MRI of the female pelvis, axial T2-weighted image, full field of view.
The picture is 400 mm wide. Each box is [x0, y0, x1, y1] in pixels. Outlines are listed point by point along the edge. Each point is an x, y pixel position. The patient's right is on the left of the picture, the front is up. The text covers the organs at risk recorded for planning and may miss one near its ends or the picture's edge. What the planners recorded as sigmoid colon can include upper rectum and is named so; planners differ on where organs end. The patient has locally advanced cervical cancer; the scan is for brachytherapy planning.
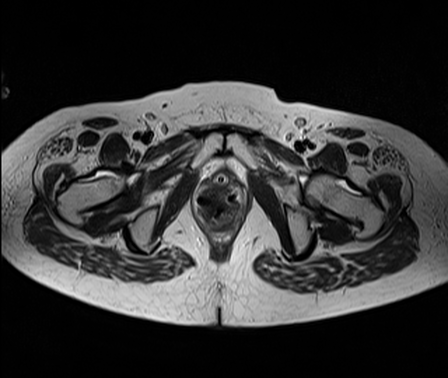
The slice passes about 2 cm below the center of the femoral heads. This slice includes the rectum. The rectum measures 22 x 14 mm (width x depth).
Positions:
- Rectum: outline 228,228 231,228 234,231 234,235 228,241 224,242 219,242 210,234 213,230 216,230 219,233 223,233